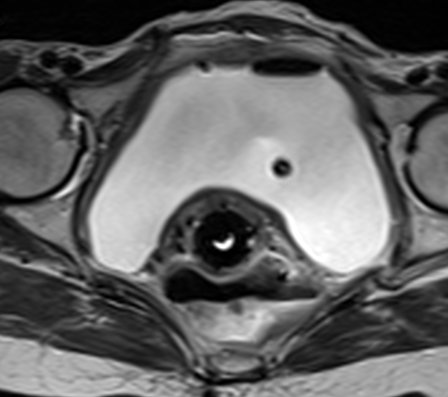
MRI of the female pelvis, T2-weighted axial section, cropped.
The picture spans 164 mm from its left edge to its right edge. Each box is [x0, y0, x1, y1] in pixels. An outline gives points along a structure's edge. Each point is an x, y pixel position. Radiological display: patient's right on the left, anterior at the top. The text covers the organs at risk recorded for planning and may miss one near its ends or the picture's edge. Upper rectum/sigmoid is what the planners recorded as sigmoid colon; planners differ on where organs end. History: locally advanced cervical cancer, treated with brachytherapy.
Organs at risk on this image: the bladder and the rectum. The bladder is 114 x 79 mm in width and depth on this image. The rectum measures 58 x 34 mm (width x depth).
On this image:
- Bladder: box [85, 56, 395, 271]
- Rectum: box [164, 254, 321, 345]